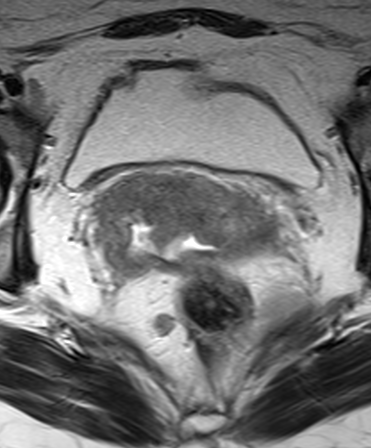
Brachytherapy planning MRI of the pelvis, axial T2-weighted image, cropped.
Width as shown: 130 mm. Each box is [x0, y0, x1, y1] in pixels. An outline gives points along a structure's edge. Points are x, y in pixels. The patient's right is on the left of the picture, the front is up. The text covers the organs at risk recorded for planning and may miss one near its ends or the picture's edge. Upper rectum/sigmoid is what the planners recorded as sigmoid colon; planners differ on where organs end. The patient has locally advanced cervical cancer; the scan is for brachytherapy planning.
Organs at risk on this image: the bladder and the rectum. The bladder measures 92 x 48 mm (width x depth). A gap of 36 mm separates the bladder from the rectum on this image.
The bladder is seen at outline 133,58 193,59 208,81 242,83 272,97 320,163 318,186 299,192 254,172 177,159 120,163 83,188 63,186 63,167 108,74 122,74.
The rectum lies at outline 199,274 218,274 251,299 247,318 226,335 217,356 208,360 199,351 193,322 183,308 183,284.